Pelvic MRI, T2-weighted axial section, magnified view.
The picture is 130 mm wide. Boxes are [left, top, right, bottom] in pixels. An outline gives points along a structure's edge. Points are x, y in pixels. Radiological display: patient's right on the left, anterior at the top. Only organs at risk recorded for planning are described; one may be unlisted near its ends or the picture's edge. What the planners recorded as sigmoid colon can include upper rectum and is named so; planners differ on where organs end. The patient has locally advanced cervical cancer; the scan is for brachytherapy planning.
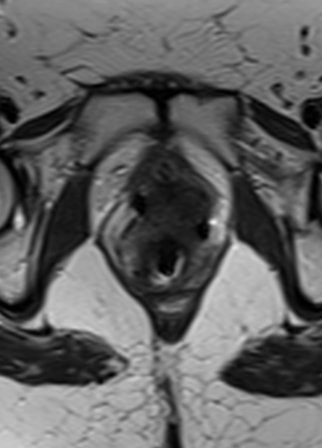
This slice includes the rectum. The rectum is 2.1 x 1.2 cm in width and depth here.
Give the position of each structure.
Rectum: outline 188,290 193,290 198,301 182,317 159,317 148,306 154,298.